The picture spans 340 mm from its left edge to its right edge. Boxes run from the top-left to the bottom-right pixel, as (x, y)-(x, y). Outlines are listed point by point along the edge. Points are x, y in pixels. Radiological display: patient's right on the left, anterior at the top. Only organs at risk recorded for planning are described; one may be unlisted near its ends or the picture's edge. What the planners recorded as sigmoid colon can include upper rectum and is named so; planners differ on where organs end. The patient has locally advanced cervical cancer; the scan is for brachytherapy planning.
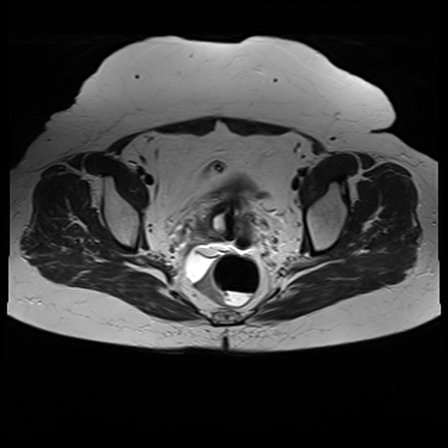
Pelvic MRI, T2-weighted axial section, whole slice.
Level: about 3 cm above the center of the femoral heads. This slice includes the urinary bladder and the rectum. The urinary bladder measures 1.9 x 1.5 cm (width x depth). The rectum is 5.1 x 4.1 cm in width and depth here.
The urinary bladder lies at outline (214, 160) (223, 161) (226, 164) (226, 168) (219, 174) (214, 174) (207, 178) (205, 178) (202, 175) (202, 172).
The rectum lies at outline (223, 254) (248, 255) (261, 269) (261, 283) (256, 291) (248, 301) (237, 307) (217, 304) (195, 287) (195, 283).